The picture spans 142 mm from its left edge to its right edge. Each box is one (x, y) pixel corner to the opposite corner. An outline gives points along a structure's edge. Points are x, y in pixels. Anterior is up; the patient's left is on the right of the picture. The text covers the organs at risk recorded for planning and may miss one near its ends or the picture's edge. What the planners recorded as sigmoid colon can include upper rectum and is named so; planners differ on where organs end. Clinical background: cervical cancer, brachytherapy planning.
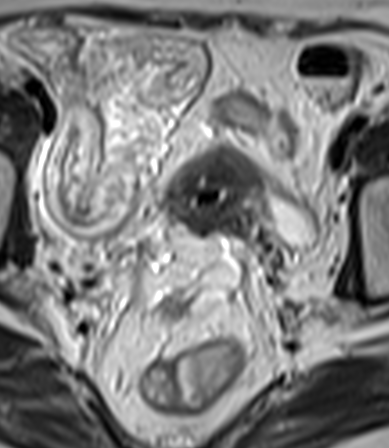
Pelvic MRI, axial T2-weighted image, close-up.
This slice includes the bladder and the rectum. The rectum is 3.9 x 2.6 cm in width and depth here.
[{"name": "bladder", "at": "outline 274,188 299,202 310,213 314,220 314,242 307,249 296,249 281,238 267,206 267,195"}, {"name": "rectum", "at": "outline 199,342 235,342 242,350 228,389 199,411 152,403 138,389 141,371 156,357"}]